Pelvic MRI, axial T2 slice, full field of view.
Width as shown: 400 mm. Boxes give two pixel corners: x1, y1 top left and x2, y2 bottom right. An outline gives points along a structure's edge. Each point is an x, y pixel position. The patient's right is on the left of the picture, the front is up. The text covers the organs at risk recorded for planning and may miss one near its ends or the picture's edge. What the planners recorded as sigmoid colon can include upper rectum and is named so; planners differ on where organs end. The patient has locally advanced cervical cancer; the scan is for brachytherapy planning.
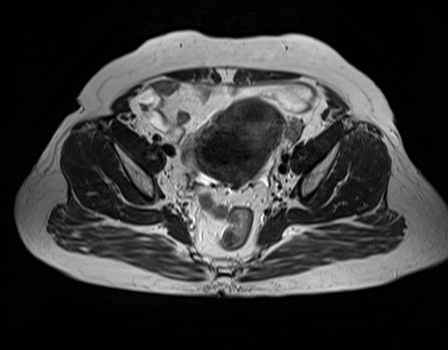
The slice passes about 4 cm cranial to the center of the femoral heads. The upper rectum/sigmoid lies across the midline.
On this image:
- Upper rectum/sigmoid: outline 203,193 214,207 224,206 230,210 234,207 249,207 254,212 251,233 241,245 233,249 227,249 223,245 223,233 233,223 226,217 217,217 209,213 200,203